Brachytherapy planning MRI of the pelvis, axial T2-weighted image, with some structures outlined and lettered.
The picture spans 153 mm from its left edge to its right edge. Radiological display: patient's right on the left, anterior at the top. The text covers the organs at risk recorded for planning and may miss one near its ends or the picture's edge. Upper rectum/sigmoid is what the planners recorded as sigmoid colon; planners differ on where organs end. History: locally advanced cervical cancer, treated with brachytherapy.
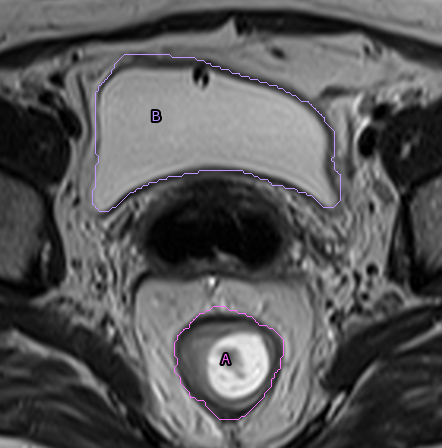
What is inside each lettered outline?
A: rectum
B: bladder
The rectum is 3.8 x 3.9 cm in width and depth here.